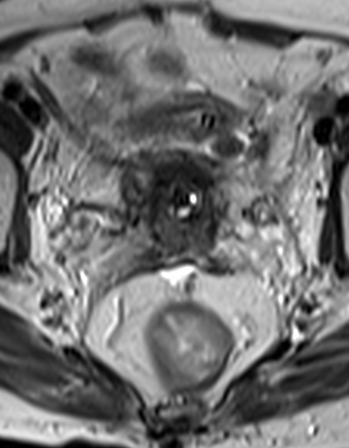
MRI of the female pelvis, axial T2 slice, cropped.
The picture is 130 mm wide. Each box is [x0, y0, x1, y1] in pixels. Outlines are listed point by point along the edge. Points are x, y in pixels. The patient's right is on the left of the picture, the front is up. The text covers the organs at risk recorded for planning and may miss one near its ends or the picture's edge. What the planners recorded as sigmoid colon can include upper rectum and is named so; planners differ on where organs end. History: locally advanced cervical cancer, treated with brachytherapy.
Organs at risk on this image: the bladder and the rectum. The bladder measures 5.8 x 2.8 cm (width x depth).
Structures:
- Bladder: outline 175,85 206,85 221,91 268,135 268,144 256,156 225,156 215,147 190,138 159,138 144,144 125,141 116,125 153,91
- Rectum: outline 172,302 209,312 231,333 231,367 200,392 172,392 156,377 147,349 150,321